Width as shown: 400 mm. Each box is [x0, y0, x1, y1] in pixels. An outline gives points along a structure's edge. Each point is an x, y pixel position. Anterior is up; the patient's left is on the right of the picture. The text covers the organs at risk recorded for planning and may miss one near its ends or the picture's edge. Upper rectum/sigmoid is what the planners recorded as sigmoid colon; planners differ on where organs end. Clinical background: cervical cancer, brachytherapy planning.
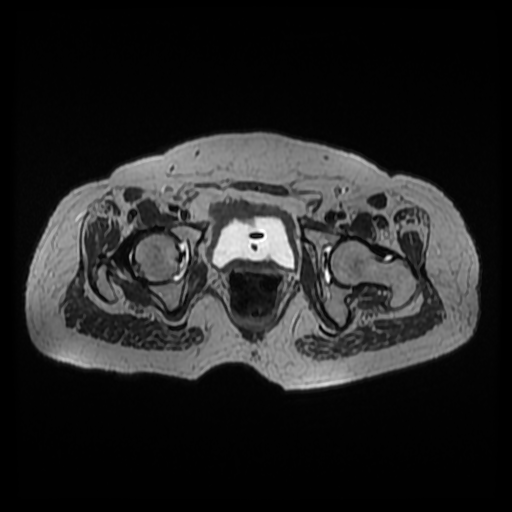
Brachytherapy planning MRI of the pelvis, axial T2 slice, full field of view.
This image is taken about 1 cm caudal to the center of the femoral heads. Organs at risk on this slice: the urinary bladder and the right femoral head. The urinary bladder measures 7.1 x 5.5 cm (width x depth).
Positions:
- Urinary bladder: box [206, 199, 296, 269]
- Right femoral head: box [134, 233, 178, 280]